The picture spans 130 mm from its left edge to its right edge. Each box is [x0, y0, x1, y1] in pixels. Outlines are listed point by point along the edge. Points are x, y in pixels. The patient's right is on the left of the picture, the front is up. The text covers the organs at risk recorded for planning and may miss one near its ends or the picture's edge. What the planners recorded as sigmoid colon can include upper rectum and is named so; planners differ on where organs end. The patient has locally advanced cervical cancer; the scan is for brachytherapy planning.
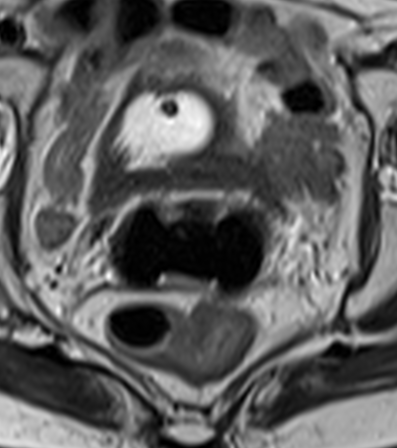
Pelvic MRI, T2-weighted axial section, magnified view.
Organs at risk on this image: the urinary bladder and the rectum. The urinary bladder measures 59 x 44 mm (width x depth). The rectum is 49 x 30 mm in width and depth here. A gap of 30 mm separates the urinary bladder from the rectum on this image.
[{"name": "urinary bladder", "at": "box [94, 74, 273, 206]"}, {"name": "rectum", "at": "box [104, 294, 253, 384]"}]